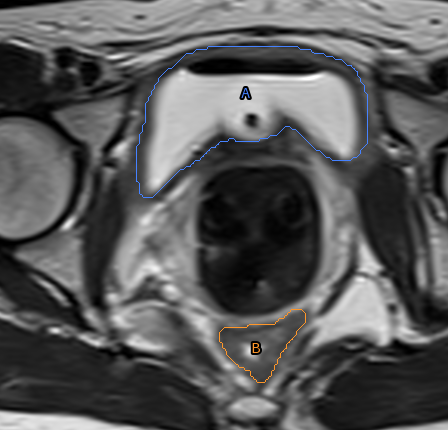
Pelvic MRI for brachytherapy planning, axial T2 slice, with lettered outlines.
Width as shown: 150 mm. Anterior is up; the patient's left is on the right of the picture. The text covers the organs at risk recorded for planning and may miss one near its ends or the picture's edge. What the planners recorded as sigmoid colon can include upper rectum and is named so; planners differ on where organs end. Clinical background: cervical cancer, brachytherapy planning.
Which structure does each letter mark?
A: bladder
B: rectum
The bladder is 77 x 51 mm in width and depth on this image. The rectum measures 29 x 25 mm (width x depth).